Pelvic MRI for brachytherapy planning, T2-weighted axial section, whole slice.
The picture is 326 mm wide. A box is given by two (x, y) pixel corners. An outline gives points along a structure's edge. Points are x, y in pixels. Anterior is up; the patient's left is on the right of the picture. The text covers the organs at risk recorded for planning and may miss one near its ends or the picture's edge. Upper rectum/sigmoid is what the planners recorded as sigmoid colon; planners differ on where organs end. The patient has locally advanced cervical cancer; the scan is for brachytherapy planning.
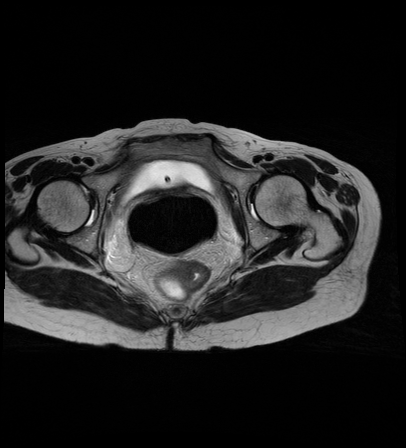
This image is taken about 0.5 cm caudal to the center of the femoral heads. Organs at risk on this slice: the urinary bladder, the rectum and the right femoral head. The urinary bladder is 84 x 48 mm in width and depth on this image. The rectum measures 46 x 32 mm (width x depth). The urinary bladder and the rectum lie 54 mm apart at their closest.
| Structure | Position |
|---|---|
| urinary bladder | outline (152, 157) (180, 158) (183, 161) (200, 164) (214, 179) (217, 191) (214, 194) (210, 194) (204, 189) (187, 185) (155, 192) (139, 193) (122, 213) (116, 216) (113, 213) (114, 204) (126, 179) (142, 160) |
| rectum | outline (177, 260) (196, 261) (209, 269) (209, 276) (193, 293) (181, 299) (172, 299) (156, 289) (153, 276) (162, 268) (170, 268) |
| right femoral head | outline (55, 180) (77, 182) (87, 198) (85, 221) (68, 233) (52, 229) (38, 212) (39, 191) |